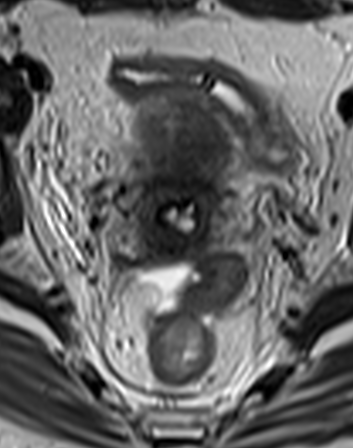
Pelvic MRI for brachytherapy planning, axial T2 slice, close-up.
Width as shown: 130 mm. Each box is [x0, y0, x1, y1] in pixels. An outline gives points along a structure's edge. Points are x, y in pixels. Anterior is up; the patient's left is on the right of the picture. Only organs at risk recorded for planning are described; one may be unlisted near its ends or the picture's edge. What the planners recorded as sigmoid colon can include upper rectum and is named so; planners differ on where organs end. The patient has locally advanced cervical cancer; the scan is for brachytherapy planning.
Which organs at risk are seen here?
Organs at risk on this slice: the bladder and the upper rectum/sigmoid colon.
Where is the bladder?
Outline 113,59 188,59 232,69 290,147 290,161 283,168 263,164 253,154 236,120 205,100 175,90 137,93 117,90 107,79 107,66.
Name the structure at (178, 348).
Upper rectum/sigmoid colon.
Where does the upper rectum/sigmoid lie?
The upper rectum/sigmoid colon lies across the midline.
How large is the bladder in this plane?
The bladder measures 69 x 41 mm (width x depth).